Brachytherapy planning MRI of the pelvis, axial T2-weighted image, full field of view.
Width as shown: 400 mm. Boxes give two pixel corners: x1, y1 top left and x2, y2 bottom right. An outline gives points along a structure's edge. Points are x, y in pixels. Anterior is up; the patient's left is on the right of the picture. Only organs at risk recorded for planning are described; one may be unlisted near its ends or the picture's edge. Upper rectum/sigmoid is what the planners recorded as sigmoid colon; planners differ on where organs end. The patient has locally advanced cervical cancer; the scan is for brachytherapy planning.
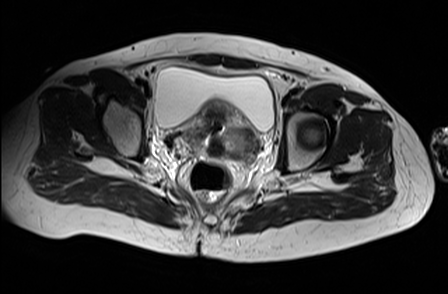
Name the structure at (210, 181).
Rectum.
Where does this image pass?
Level: about 1.5 cm cranial to the center of the femoral heads.
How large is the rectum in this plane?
The rectum measures 3.6 x 3.9 cm (width x depth).
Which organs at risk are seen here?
Organs at risk on this slice: the bladder, the rectum and the left femoral head.
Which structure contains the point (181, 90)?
Bladder.
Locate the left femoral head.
Box x1=300 y1=120 x2=322 y2=145.